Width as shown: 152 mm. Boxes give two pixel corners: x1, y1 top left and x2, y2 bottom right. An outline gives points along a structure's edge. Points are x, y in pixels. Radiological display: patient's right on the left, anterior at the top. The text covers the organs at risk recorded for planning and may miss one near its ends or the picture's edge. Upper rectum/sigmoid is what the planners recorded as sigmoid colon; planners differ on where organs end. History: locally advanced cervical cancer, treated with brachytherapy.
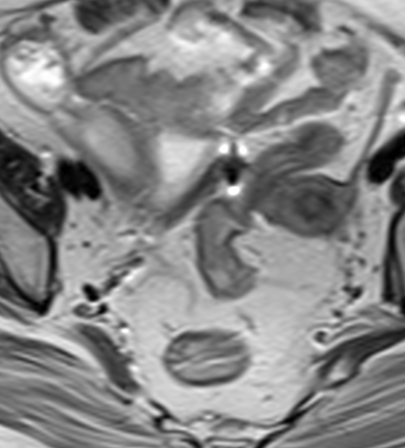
Brachytherapy planning MRI of the pelvis, axial T2 slice, magnified view.
This slice includes the bladder, the rectum and the upper rectum/sigmoid colon. The bladder is 2.2 x 3.5 cm in width and depth on this image. The upper rectum/sigmoid colon is seen across the midline.
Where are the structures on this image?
The bladder occupies outline 158,117 172,129 202,129 207,135 202,155 187,172 178,190 161,207 152,202 152,184 158,167 158,138 152,123.
The rectum occupies outline 193,329 231,332 242,341 245,367 234,382 219,388 187,388 170,376 164,353 172,341.
The upper rectum/sigmoid colon lies at outline 309,123 332,126 338,135 335,149 324,158 315,155 309,158 251,202 231,239 231,254 245,268 248,280 236,292 222,292 210,286 199,266 193,242 196,225 216,199 239,181 254,158 295,129.